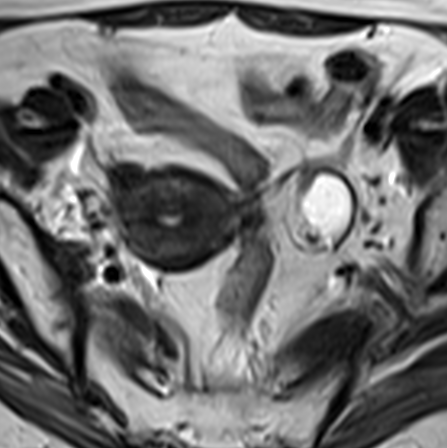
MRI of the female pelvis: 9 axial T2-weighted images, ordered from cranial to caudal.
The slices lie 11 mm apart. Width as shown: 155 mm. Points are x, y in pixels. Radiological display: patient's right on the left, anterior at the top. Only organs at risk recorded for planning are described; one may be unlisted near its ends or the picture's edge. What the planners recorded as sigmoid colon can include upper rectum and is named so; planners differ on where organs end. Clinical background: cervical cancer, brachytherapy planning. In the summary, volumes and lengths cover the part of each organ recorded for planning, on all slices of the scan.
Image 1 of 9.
Points: upper rectum/sigmoid (226, 352). The upper rectum/sigmoid lies across the midline.
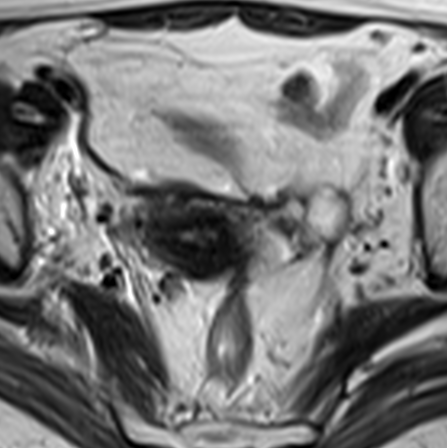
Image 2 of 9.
Points: upper rectum/sigmoid (226, 345).
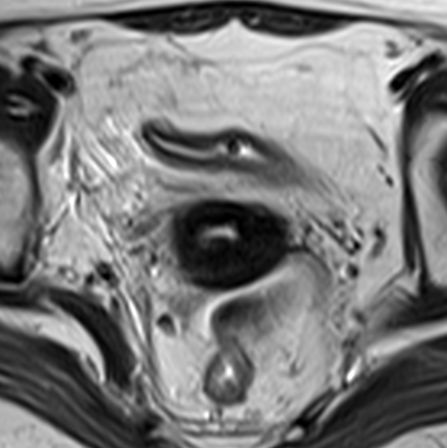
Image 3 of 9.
Points: bladder (239, 152), rectum (255, 329). The rectum measures 3.6 x 5.1 cm (width x depth). A gap of 28 mm separates the bladder from the rectum on this image.
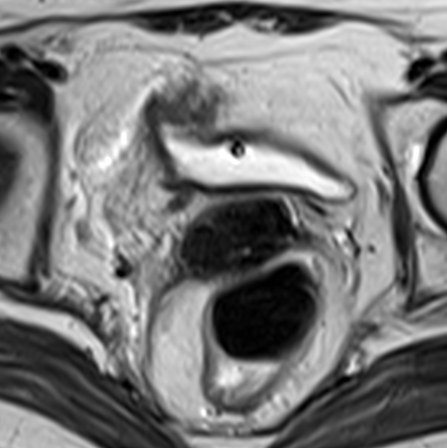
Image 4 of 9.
Points: bladder (185, 120), rectum (259, 329). The rectum is 4.1 x 5.3 cm in width and depth here. The bladder and the rectum lie 24 mm apart at their closest.
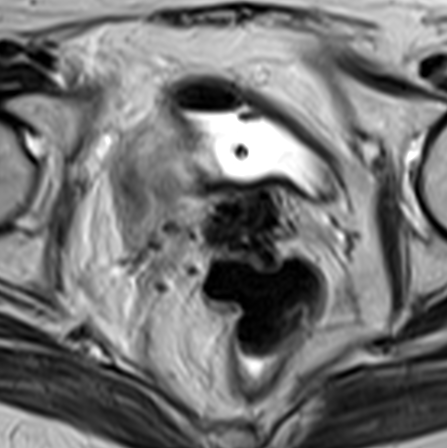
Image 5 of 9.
Points: bladder (230, 136), rectum (275, 307). The bladder measures 6.2 x 4.3 cm (width x depth). A gap of 20 mm separates the bladder from the rectum on this image.
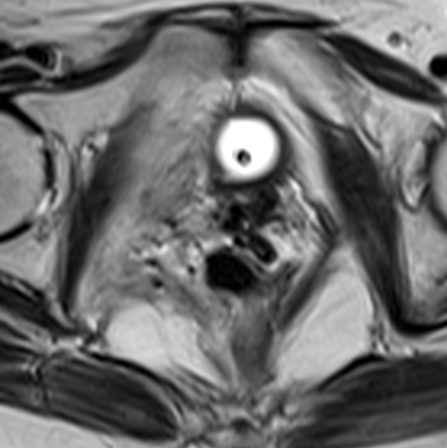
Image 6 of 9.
Points: bladder (249, 149), rectum (249, 300). A gap of 18 mm separates the bladder from the rectum on this image.
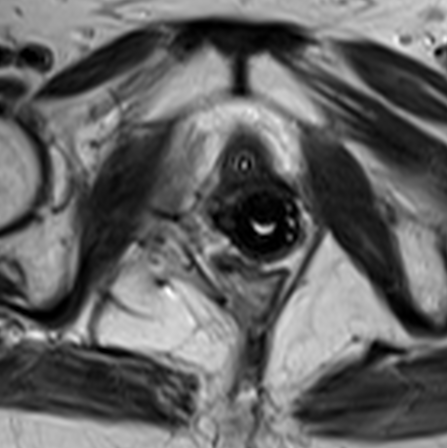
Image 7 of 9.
Points: rectum (249, 291). The rectum measures 2.6 x 2.3 cm (width x depth).
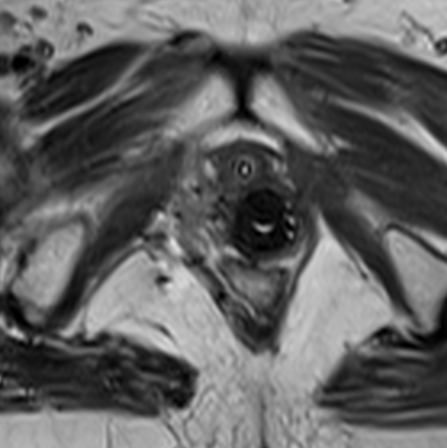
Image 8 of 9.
Points: rectum (262, 291).
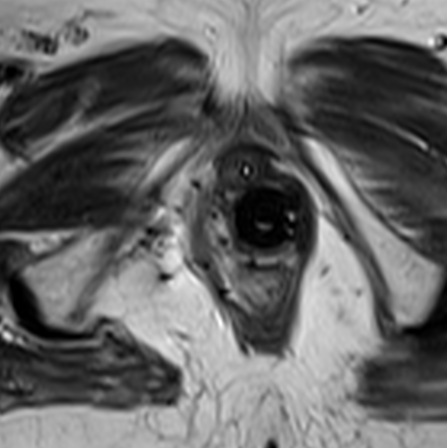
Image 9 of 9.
Points: rectum (259, 288).
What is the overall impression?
Bladder, as recorded: about 52 mL, 5.0 cm tall. The recorded part of the rectum is 8.2 cm tall, about 64 mL. The recorded part of the upper rectum/sigmoid is 2.2 cm tall, about 26 mL. The rectum is deepest on image 4 (53 mm front to back).